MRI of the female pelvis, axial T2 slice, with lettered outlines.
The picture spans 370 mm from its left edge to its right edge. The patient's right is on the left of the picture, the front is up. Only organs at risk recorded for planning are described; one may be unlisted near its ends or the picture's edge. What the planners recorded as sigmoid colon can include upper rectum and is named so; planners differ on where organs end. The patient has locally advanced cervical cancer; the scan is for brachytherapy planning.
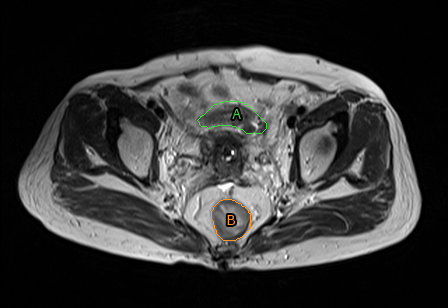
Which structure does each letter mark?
A: bladder
B: rectum
The slice passes about 2.5 cm cranial to the center of the femoral heads.